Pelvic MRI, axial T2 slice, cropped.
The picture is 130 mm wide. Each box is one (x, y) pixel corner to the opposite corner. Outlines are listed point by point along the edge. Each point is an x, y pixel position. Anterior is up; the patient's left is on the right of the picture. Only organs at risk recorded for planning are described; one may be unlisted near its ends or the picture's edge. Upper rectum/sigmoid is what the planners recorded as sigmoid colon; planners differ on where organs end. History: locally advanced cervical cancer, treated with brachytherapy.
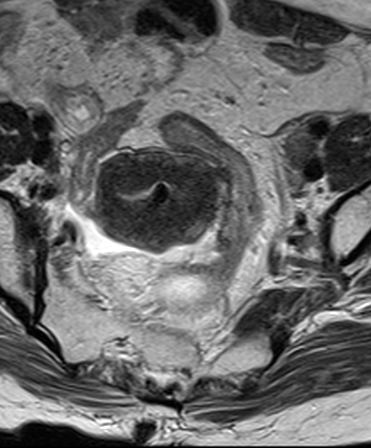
The upper rectum/sigmoid lies across the midline.
The upper rectum/sigmoid is seen at outline 170,115 190,116 243,152 261,191 261,216 238,265 211,304 190,316 174,316 161,309 154,282 168,270 200,266 216,257 225,222 225,184 199,152 181,152 159,132 161,120.